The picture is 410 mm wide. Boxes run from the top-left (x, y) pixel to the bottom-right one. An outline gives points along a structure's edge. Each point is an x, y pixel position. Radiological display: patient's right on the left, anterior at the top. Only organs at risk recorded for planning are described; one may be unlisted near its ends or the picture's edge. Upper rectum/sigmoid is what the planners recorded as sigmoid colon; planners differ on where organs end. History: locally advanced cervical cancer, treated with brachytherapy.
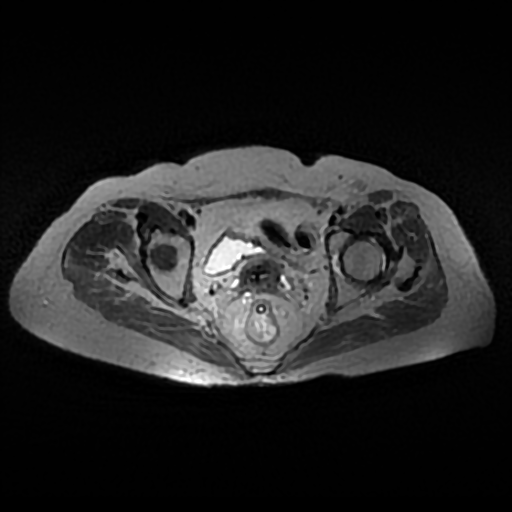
MRI of the female pelvis, axial T2 slice, full field of view.
The slice passes about 1.5 cm above the center of the femoral heads. A gap of 32 mm separates the bladder from the rectum on this image.
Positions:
- Bladder: outline 264,219 280,224 290,239 299,223 315,224 321,236 321,256 315,269 302,270 276,256 255,253 227,271 215,275 203,273 202,264 210,247 228,227 247,229 257,226
- Rectum: outline 259,299 271,303 278,325 277,336 266,343 255,343 249,340 245,334 245,322 250,306
- Left femoral head: outline 359,241 375,246 380,252 378,272 369,280 356,280 352,278 347,274 343,265 345,252